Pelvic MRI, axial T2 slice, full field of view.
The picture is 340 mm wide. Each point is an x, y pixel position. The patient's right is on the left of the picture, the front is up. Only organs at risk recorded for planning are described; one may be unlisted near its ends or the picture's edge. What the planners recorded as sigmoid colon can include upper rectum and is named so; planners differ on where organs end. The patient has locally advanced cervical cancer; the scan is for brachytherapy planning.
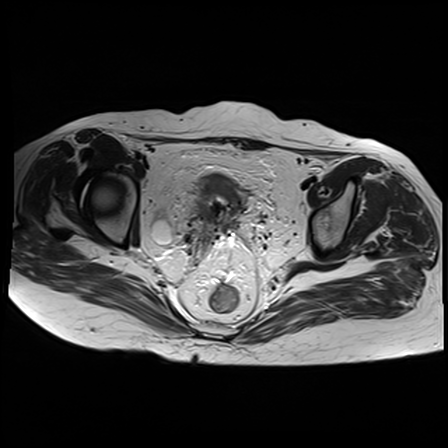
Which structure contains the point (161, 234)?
Bladder.
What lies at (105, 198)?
Right femoral head.
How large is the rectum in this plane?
The rectum is 22 x 24 mm in width and depth here.
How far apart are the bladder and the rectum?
The bladder and the rectum lie 50 mm apart at their closest.
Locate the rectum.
(224, 300).
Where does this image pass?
Level: about 1.5 cm cranial to the center of the femoral heads.